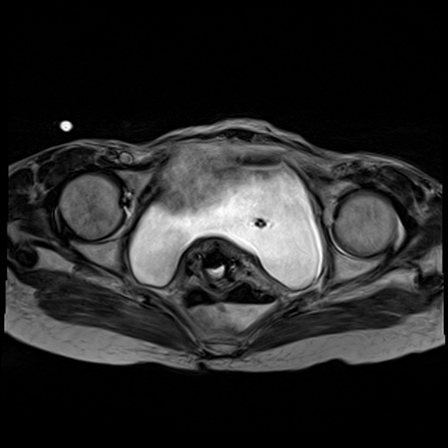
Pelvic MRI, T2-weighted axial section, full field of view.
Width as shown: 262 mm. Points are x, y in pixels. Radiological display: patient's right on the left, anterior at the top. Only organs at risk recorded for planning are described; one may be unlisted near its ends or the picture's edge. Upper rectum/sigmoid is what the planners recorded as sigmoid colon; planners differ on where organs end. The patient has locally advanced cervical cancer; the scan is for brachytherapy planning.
This image is taken about 1 cm above the center of the femoral heads. The bladder and the rectum lie 8 mm apart at their closest.
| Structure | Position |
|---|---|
| bladder | (268, 212) |
| rectum | (228, 312) |
| right femoral head | (90, 206) |
| left femoral head | (367, 226) |